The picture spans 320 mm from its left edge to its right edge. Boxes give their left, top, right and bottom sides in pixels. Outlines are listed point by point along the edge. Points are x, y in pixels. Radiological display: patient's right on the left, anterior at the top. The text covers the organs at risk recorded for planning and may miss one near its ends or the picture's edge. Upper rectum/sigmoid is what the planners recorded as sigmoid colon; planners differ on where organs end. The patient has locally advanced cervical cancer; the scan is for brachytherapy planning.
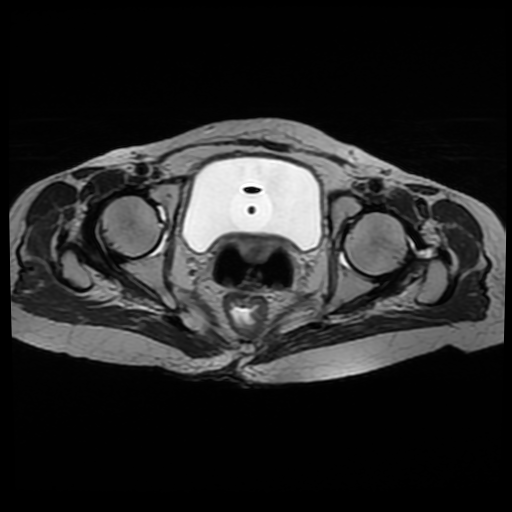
Pelvic MRI, axial T2-weighted image, whole slice.
The slice passes near the center of the femoral heads. This slice includes the bladder, the rectum and both femoral heads. The bladder is 89 x 63 mm in width and depth on this image. The rectum measures 27 x 29 mm (width x depth). On this section the femoral heads are 40 mm (right) and 40 mm (left) across.
The bladder occupies box left=183, top=152, right=324, bottom=252.
Rectum: box left=225, top=293, right=267, bottom=338.
The right femoral head is seen at box left=101, top=195, right=159, bottom=256.
The left femoral head lies at box left=346, top=212, right=406, bottom=273.